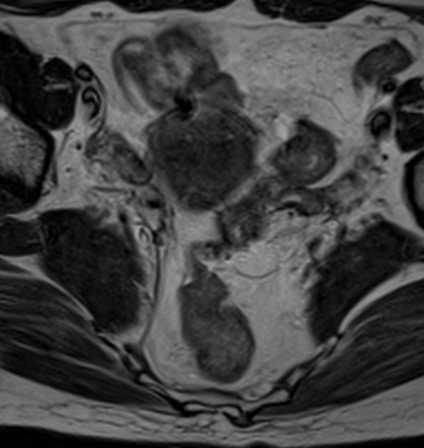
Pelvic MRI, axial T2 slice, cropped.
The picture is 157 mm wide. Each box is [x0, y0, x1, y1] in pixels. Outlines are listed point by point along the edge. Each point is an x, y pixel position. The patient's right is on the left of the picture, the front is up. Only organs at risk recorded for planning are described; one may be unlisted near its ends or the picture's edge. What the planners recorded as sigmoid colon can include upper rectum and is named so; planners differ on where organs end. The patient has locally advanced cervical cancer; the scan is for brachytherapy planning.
Organs at risk on this image: the upper rectum/sigmoid colon. The upper rectum/sigmoid colon is seen across the midline.
The upper rectum/sigmoid colon occupies outline 299,122 321,129 332,140 334,155 321,173 268,210 241,250 210,263 226,288 222,310 246,316 252,328 248,367 237,376 213,376 195,363 177,330 186,257 219,228 222,208 261,177.